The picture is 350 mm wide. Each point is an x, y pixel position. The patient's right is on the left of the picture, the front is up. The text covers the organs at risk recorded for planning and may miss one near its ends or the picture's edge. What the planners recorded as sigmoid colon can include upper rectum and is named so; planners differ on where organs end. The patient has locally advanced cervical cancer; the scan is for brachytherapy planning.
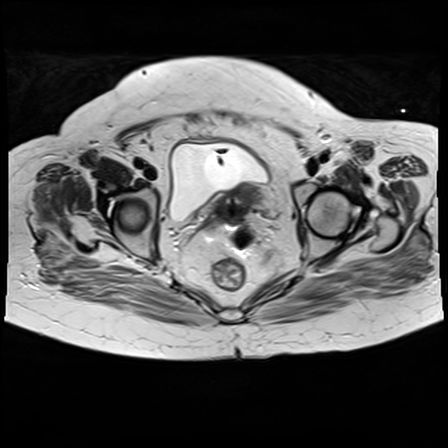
Pelvic MRI, T2-weighted axial section, full field of view.
Level: near the center of the femoral heads.
Bladder: (199, 170).
The rectum lies at (227, 275).
Right femoral head: (132, 214).
Left femoral head: (328, 213).